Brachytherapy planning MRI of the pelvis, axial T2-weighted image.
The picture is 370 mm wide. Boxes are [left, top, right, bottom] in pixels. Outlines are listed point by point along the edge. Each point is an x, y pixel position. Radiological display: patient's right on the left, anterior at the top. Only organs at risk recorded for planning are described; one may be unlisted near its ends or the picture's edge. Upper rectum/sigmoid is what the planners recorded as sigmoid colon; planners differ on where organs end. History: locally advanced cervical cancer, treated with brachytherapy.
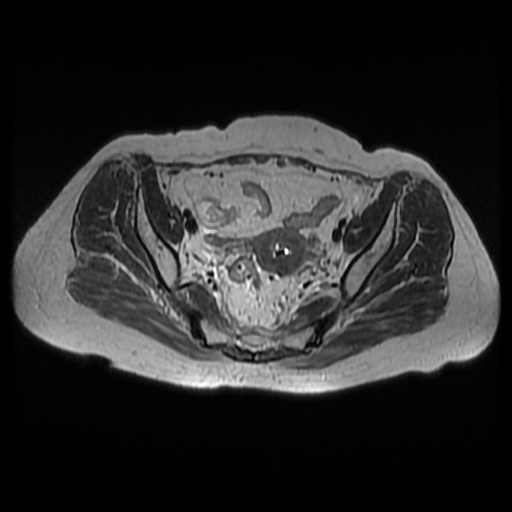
The slice passes about 4.5 cm above the center of the femoral heads. Organs at risk on this slice: the upper rectum/sigmoid colon. The upper rectum/sigmoid colon is seen to the patient's right of the midline.
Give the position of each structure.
Upper rectum/sigmoid colon: box [229, 257, 258, 285].